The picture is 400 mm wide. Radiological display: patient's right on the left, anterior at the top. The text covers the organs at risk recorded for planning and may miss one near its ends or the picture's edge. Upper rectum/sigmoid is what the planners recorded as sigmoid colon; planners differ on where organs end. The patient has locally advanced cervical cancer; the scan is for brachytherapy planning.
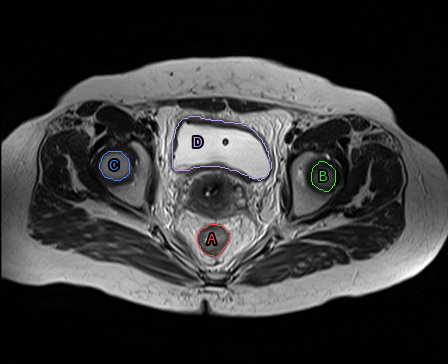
Pelvic MRI for brachytherapy planning, axial T2 slice, with some structures outlined and lettered.
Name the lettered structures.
A: rectum
B: left femoral head
C: right femoral head
D: urinary bladder
The slice passes about 2 cm above the center of the femoral heads. The urinary bladder measures 8.9 x 5.8 cm (width x depth). The rectum measures 3.0 x 3.0 cm (width x depth).